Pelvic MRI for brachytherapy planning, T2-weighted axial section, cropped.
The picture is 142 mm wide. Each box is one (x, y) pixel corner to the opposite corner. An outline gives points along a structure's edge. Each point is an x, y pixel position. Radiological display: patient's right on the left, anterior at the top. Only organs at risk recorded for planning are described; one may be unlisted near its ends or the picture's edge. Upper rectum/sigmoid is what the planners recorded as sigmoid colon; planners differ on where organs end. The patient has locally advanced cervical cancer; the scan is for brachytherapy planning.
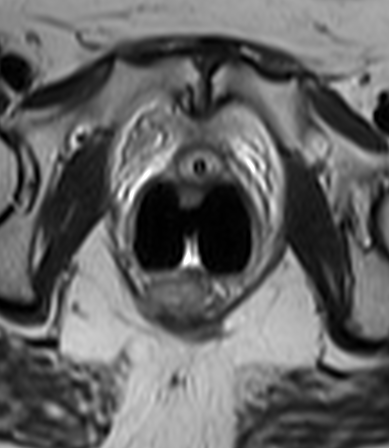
The rectum is 2.4 x 1.3 cm in width and depth here.
[{"name": "rectum", "at": "outline 156,281 163,285 166,281 174,285 177,281 199,281 210,292 210,307 202,314 184,314 181,310 166,310 159,307 149,296 149,289"}]